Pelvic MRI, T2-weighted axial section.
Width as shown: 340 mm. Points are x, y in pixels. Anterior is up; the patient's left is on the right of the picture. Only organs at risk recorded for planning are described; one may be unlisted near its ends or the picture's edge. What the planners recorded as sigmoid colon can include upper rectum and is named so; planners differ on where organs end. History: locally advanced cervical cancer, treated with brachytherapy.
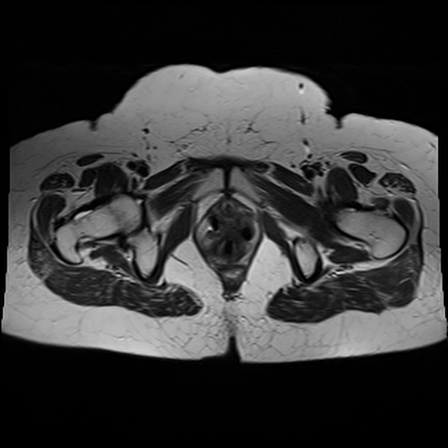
The slice passes about 2 cm caudal to the center of the femoral heads. Organs at risk on this slice: the rectum. The rectum is 22 x 16 mm in width and depth here.
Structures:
- Rectum: (231, 276)